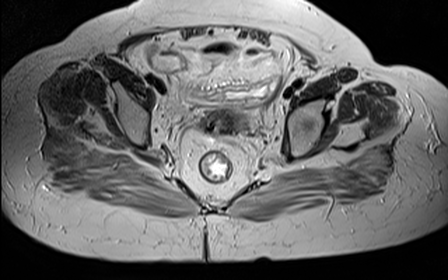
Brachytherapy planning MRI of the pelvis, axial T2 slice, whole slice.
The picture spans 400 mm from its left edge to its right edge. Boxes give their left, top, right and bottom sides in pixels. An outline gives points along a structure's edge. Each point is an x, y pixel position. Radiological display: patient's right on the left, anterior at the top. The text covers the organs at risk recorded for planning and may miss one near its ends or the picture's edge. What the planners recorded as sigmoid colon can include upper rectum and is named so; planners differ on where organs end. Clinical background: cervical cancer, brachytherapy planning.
The slice passes about 2 cm cranial to the center of the femoral heads. This slice includes the rectum. The rectum is 29 x 29 mm in width and depth here.
[{"name": "rectum", "at": "box left=200, top=151, right=231, bottom=182"}]